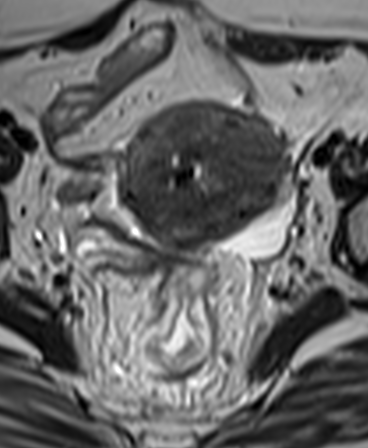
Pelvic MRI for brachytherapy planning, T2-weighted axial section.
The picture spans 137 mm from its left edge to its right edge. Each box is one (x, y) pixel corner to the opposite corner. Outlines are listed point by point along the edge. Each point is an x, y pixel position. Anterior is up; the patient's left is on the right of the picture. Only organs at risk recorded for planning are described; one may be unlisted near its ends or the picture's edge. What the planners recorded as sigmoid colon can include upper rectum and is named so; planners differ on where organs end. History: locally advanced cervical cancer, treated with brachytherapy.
Organs at risk on this image: the upper rectum/sigmoid. The upper rectum/sigmoid lies across the midline.
Upper rectum/sigmoid: outline 93,220 110,223 209,273 206,290 209,339 206,350 188,368 174,375 156,375 139,350 142,332 160,315 160,294 167,283 160,276 114,265 79,269 68,258 72,234.